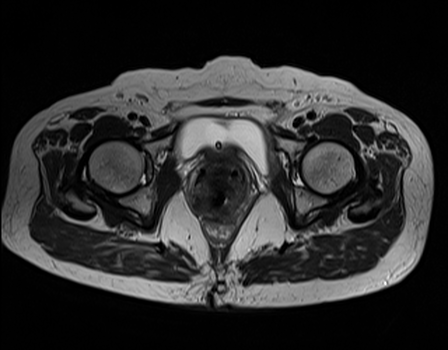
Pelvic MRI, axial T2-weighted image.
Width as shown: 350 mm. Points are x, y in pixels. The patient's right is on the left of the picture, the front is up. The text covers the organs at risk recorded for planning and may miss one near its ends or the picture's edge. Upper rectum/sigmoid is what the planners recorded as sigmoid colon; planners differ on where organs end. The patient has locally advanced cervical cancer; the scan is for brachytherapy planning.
Level: near the widest part of the femoral heads. A gap of 45 mm separates the urinary bladder from the rectum on this image. On this section the femoral heads are 46 mm (right) and 45 mm (left) across.
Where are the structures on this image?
The urinary bladder is seen at (209, 132).
Rectum: (217, 230).
Right femoral head: (116, 165).
Left femoral head: (325, 165).